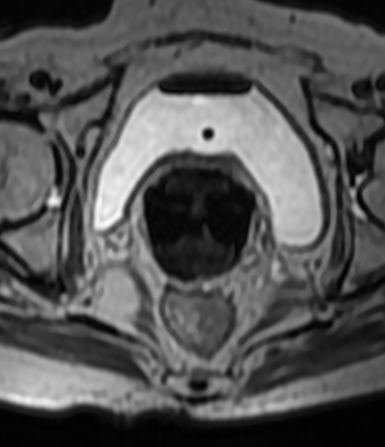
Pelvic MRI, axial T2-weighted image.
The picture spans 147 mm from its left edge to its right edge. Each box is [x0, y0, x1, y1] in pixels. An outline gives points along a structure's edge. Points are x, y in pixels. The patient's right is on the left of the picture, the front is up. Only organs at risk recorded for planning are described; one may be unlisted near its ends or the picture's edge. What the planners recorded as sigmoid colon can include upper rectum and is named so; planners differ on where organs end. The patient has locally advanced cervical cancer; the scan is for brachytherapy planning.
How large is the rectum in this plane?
The rectum measures 27 x 27 mm (width x depth).
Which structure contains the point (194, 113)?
Urinary bladder.
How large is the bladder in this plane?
The urinary bladder measures 90 x 69 mm (width x depth).
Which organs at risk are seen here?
Organs at risk on this image: the urinary bladder and the rectum.
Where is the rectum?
Outline 170,286 229,296 233,323 217,351 200,356 182,345 170,331 164,294.